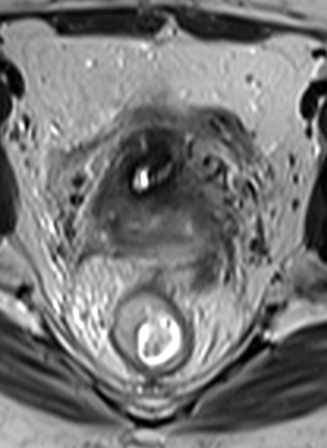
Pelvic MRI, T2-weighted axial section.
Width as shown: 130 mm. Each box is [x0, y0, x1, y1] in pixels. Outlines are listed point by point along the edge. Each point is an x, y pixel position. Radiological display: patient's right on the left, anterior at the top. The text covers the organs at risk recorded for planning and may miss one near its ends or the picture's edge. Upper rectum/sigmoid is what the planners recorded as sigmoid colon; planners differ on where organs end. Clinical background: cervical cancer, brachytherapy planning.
The bladder measures 3.0 x 2.2 cm (width x depth).
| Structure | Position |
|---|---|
| bladder | outline 193,108 225,108 231,111 256,136 259,155 253,162 247,162 225,140 212,133 203,133 193,127 187,121 187,114 |
| rectum | outline 143,284 159,288 187,322 187,357 168,373 140,373 114,347 114,313 |